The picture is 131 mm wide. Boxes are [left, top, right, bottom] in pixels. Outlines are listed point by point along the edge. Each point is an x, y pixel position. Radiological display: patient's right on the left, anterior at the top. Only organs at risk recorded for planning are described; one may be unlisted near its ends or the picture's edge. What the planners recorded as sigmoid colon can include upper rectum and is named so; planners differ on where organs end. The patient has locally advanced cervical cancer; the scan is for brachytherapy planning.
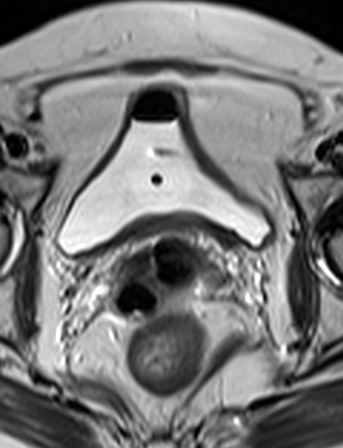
MRI of the female pelvis, T2-weighted axial section, cropped.
The urinary bladder is 8.3 x 6.7 cm in width and depth on this image.
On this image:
- Urinary bladder: outline 161,84 187,95 196,138 221,176 264,210 273,224 270,241 253,247 196,216 167,216 135,227 93,256 67,256 58,247 61,221 121,135 130,95 138,87
- Rectum: outline 167,313 190,313 196,319 201,330 201,353 193,376 173,393 161,396 130,373 127,344 144,324